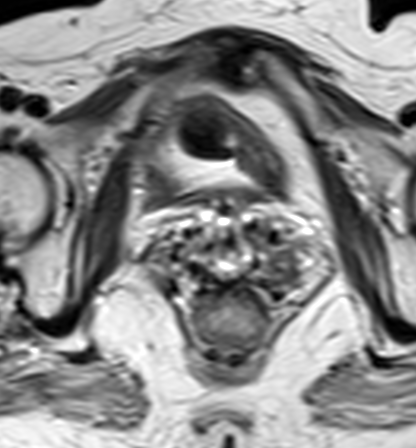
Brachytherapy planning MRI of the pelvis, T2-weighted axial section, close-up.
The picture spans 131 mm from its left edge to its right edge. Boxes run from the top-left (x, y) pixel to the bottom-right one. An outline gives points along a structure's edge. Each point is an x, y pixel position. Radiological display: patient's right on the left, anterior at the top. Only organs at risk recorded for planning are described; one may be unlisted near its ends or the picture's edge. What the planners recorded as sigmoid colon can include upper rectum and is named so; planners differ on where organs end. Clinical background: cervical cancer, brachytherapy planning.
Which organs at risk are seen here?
Organs at risk on this slice: the urinary bladder and the rectum.
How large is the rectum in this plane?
The rectum measures 2.4 x 1.8 cm (width x depth).
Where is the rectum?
Outline 210,292 248,292 264,308 264,327 248,346 216,346 197,333 191,305.
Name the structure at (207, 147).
Urinary bladder.
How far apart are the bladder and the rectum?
The urinary bladder and the rectum lie 29 mm apart at their closest.